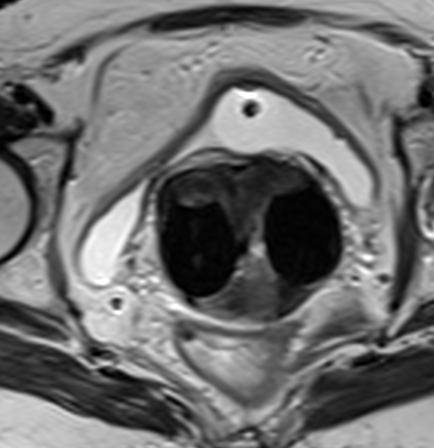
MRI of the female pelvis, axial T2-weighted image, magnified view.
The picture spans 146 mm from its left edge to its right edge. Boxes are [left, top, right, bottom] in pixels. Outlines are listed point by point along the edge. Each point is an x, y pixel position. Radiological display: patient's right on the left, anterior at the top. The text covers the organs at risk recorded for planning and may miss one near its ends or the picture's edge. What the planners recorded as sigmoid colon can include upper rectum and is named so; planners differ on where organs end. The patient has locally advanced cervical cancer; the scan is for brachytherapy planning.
This slice includes the urinary bladder and the rectum. The urinary bladder is 103 x 74 mm in width and depth on this image.
Urinary bladder: outline 222,69 274,72 324,105 376,176 370,207 348,207 314,158 238,155 204,145 158,179 118,274 105,287 81,287 72,271 81,228 139,164 201,112 210,81.
Rectum: outline 176,314 219,330 268,333 293,324 296,336 281,364 274,385 259,403 253,403 213,382 182,354 173,321.